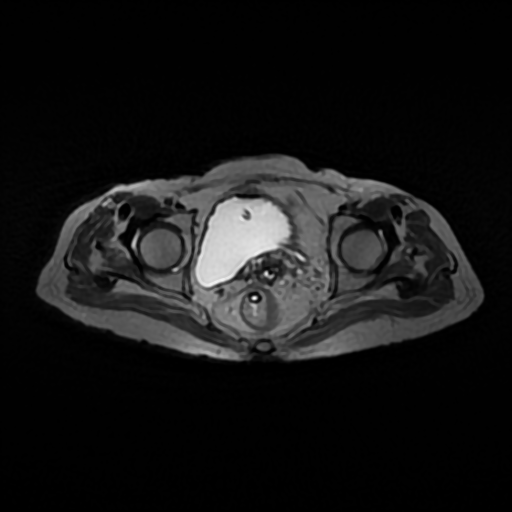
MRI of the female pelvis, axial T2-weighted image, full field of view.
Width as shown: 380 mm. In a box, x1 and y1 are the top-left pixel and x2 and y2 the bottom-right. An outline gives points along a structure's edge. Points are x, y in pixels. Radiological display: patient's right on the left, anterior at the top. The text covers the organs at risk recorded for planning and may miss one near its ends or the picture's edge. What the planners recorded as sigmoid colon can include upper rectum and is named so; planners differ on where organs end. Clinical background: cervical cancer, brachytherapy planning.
This image is taken about 1 cm cranial to the center of the femoral heads. The urinary bladder measures 85 x 73 mm (width x depth). The rectum measures 29 x 32 mm (width x depth).
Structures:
- Urinary bladder: box x1=195 y1=188 x2=308 y2=286
- Rectum: box x1=240 y1=287 x2=278 y2=329
- Right femoral head: box x1=140 y1=229 x2=181 y2=268
- Left femoral head: box x1=343 y1=230 x2=381 y2=269